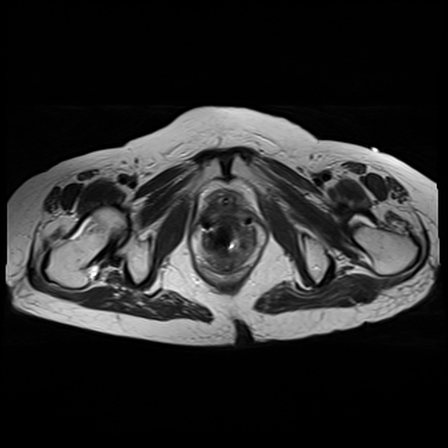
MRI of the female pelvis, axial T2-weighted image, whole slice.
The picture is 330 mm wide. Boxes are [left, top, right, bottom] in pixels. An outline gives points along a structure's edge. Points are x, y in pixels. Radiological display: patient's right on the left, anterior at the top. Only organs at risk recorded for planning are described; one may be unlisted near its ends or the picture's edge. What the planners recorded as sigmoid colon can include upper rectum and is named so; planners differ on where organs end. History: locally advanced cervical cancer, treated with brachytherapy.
This image is taken about 2.5 cm caudal to the center of the femoral heads. Organs at risk on this slice: the rectum. The rectum measures 36 x 11 mm (width x depth).
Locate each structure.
The rectum is seen at outline 203,266 207,269 219,272 223,275 235,273 240,269 245,266 248,266 249,269 237,280 214,280 203,273 202,270 202,268.